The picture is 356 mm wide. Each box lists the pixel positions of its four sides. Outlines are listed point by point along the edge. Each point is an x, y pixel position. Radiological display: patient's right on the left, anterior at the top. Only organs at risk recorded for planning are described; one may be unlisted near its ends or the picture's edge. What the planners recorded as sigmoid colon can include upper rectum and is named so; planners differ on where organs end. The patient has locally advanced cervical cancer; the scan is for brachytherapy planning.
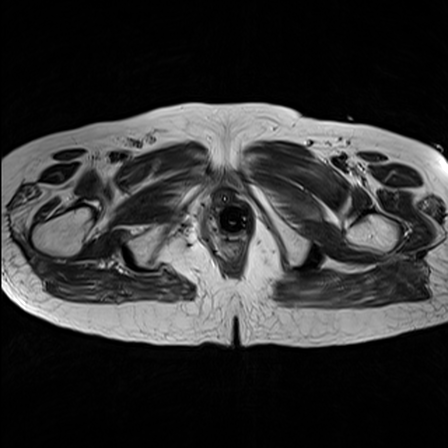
Brachytherapy planning MRI of the pelvis, axial T2-weighted image.
This image is taken about 5 cm below the center of the femoral heads. The rectum measures 20 x 17 mm (width x depth).
The rectum occupies outline (221, 238) (227, 242) (228, 241) (231, 242) (240, 241) (242, 244) (241, 249) (234, 258) (228, 258) (220, 251) (219, 241).